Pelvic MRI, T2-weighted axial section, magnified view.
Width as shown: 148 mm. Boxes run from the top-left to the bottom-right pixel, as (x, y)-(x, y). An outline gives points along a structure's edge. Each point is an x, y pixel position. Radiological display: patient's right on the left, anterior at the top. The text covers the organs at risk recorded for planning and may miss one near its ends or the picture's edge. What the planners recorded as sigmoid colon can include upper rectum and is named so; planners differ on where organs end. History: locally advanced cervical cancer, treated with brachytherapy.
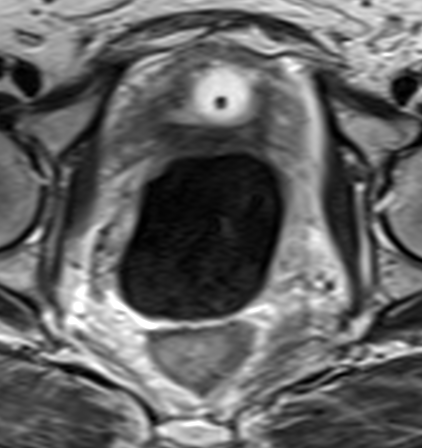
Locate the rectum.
Outline (198, 324) (242, 324) (251, 333) (242, 359) (210, 389) (177, 383) (145, 342) (154, 330).
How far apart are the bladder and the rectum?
The bladder and the rectum lie 61 mm apart at their closest.
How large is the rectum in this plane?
The rectum is 38 x 24 mm in width and depth here.
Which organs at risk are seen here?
Organs at risk on this slice: the bladder and the rectum.
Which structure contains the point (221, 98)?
Bladder.